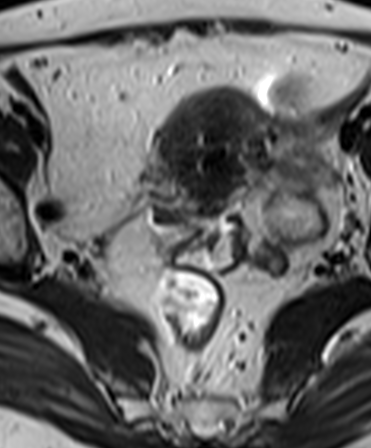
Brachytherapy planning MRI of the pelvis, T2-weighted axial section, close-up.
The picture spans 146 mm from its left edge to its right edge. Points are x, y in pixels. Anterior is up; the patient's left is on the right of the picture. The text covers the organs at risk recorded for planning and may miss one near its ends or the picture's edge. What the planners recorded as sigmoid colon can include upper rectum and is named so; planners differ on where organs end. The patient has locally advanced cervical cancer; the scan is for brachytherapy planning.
The upper rectum/sigmoid colon lies across the midline.
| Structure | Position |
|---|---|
| upper rectum/sigmoid colon | (189, 287) |